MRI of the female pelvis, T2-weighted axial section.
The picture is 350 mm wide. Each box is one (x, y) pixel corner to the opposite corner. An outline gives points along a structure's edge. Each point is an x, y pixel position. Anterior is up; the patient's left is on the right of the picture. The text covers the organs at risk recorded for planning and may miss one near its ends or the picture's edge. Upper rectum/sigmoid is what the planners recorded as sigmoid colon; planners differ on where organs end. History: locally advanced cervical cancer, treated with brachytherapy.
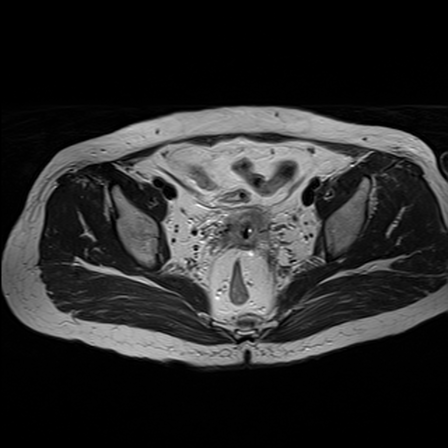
Level: about 3.5 cm cranial to the center of the femoral heads. The bladder is 26 x 12 mm in width and depth on this image.
The bladder lies at box (220, 189) to (252, 203).
Upper rectum/sigmoid: box (231, 260) to (247, 301).